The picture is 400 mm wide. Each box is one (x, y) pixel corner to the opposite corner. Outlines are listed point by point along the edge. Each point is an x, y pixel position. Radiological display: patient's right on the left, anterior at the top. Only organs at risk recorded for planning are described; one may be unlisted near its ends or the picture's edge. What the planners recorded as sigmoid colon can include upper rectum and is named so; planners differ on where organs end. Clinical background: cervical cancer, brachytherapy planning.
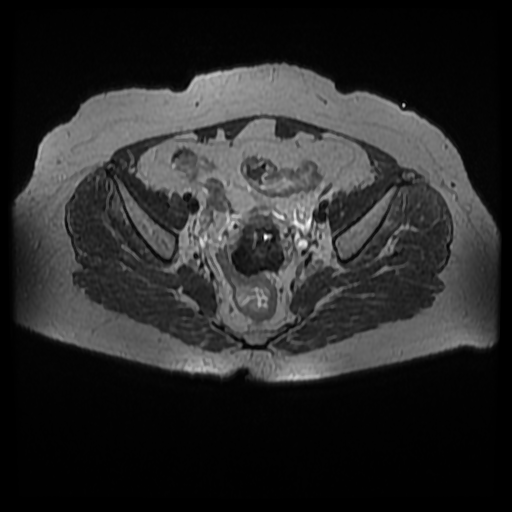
MRI of the female pelvis, T2-weighted axial section, full field of view.
This image is taken about 4 cm above the center of the femoral heads. Organs at risk on this image: the upper rectum/sigmoid. The upper rectum/sigmoid lies across the midline.
The upper rectum/sigmoid lies at outline 221,247 227,250 225,258 233,269 250,277 264,273 275,283 277,302 271,315 254,317 243,313 236,306 234,288 216,261 216,252.